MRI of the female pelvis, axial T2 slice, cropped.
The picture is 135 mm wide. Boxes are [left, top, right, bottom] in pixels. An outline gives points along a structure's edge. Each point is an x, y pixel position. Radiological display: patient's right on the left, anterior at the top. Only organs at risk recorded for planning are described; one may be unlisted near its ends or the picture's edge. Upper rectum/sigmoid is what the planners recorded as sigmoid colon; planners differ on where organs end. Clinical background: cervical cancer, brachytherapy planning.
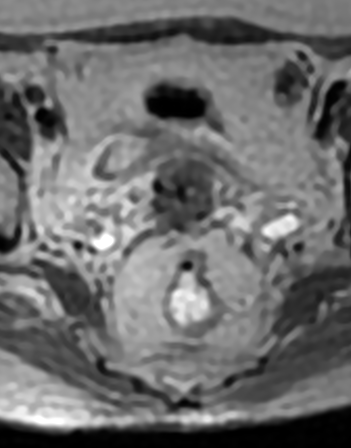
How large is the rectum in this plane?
The rectum measures 22 x 33 mm (width x depth).
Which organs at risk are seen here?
Organs at risk on this image: the bladder and the rectum.
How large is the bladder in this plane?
The bladder is 22 x 18 mm in width and depth on this image.
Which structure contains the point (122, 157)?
Bladder.
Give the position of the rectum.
Outline 193,253 203,255 207,282 222,305 220,324 199,337 176,333 166,318 168,295 178,268.